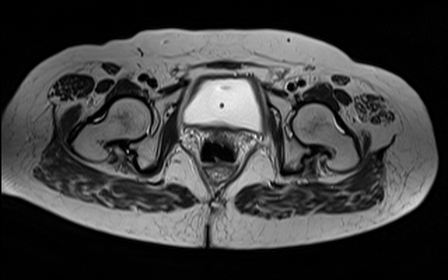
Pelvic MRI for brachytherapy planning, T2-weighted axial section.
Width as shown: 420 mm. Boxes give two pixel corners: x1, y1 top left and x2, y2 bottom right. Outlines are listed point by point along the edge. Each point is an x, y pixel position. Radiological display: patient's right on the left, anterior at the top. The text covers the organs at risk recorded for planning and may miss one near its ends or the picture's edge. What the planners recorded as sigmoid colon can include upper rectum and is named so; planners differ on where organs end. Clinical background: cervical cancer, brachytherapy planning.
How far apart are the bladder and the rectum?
A gap of 33 mm separates the bladder from the rectum on this image.
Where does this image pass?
Level: about 1.5 cm caudal to the center of the femoral heads.
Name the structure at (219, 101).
Bladder.
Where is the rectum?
Outline 231,164 234,164 237,168 221,182 213,182 203,171 206,167 227,167.
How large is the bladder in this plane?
The bladder is 79 x 55 mm in width and depth on this image.